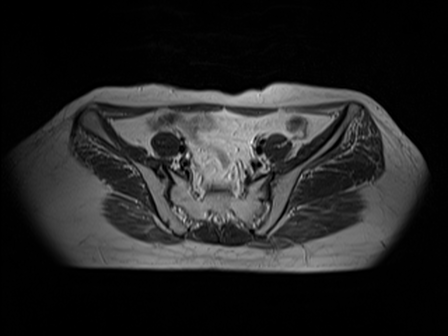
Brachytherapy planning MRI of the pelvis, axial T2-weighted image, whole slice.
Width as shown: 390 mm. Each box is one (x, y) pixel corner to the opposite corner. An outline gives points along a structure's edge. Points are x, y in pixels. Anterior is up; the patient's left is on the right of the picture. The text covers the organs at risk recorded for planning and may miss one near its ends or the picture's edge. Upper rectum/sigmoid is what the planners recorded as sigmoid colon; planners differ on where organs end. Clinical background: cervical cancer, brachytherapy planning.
Level: about 8 cm cranial to the center of the femoral heads. This slice includes the upper rectum/sigmoid colon. The upper rectum/sigmoid colon is seen to the patient's right of the midline.
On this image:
- Upper rectum/sigmoid colon: outline 196,116 209,116 213,121 213,123 210,126 207,128 198,128 195,132 202,140 217,146 224,153 230,160 230,164 227,167 224,167 213,154 195,147 188,139 186,136 186,126